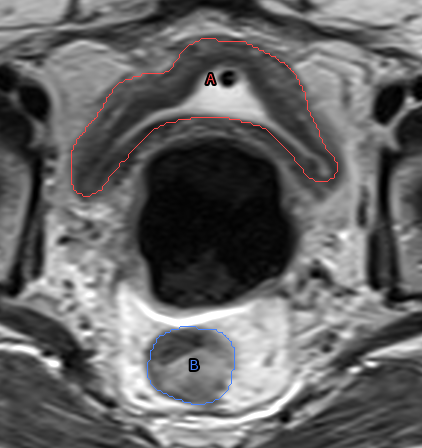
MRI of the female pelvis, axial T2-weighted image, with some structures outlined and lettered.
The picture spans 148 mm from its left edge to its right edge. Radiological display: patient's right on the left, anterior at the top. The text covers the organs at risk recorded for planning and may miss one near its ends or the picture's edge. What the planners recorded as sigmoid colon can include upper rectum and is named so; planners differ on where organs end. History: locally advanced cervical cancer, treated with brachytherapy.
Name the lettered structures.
A: urinary bladder
B: rectum
The rectum is 3.1 x 2.8 cm in width and depth here.